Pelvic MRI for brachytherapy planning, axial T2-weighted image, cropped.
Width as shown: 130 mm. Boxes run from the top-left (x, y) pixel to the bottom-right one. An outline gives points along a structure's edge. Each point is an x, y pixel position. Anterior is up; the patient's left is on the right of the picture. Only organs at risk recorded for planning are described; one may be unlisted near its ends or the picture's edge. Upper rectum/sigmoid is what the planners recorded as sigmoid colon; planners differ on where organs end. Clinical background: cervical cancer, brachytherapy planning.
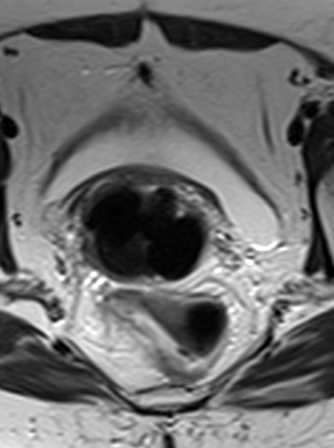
This slice includes the urinary bladder and the rectum.
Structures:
- Urinary bladder: outline 141,63 164,77 186,108 234,147 279,209 282,240 274,248 248,243 203,184 161,167 108,170 60,209 43,200 57,153 119,105
- Rectum: box (112, 289) to (232, 376)